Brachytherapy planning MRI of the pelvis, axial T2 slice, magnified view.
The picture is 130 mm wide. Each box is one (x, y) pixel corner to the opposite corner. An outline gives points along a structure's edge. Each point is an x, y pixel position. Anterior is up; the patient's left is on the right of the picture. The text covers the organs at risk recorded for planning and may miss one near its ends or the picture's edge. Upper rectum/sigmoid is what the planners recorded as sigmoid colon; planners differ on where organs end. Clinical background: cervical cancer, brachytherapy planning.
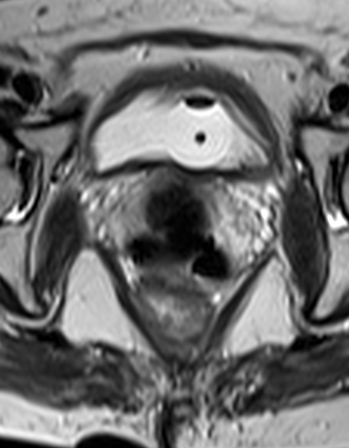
The bladder measures 73 x 43 mm (width x depth).
The bladder is seen at outline 175,60 215,63 246,85 280,144 280,159 271,169 231,172 141,162 97,172 91,166 88,138 97,110 141,66.
Rectum: outline 144,277 203,293 212,302 206,324 190,339 172,339 138,296 138,284.